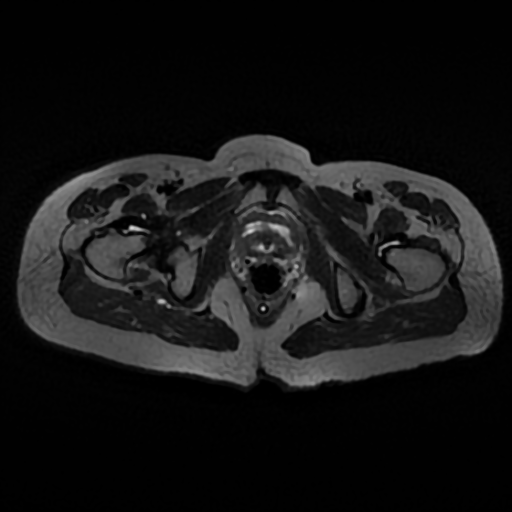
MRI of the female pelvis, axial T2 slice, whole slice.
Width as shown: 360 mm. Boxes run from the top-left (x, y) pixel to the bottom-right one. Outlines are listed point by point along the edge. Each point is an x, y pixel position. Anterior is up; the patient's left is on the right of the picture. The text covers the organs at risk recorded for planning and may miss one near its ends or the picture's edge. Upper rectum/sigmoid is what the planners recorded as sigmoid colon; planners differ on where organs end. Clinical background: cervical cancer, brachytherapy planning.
This image is taken about 2.5 cm caudal to the center of the femoral heads. The rectum measures 27 x 13 mm (width x depth).
Urinary bladder: outline 252,214 277,216 290,223 297,232 295,244 290,245 281,238 267,233 252,233 242,238 239,237 238,232 241,224.
The rectum lies at outline 250,294 264,300 269,300 279,295 283,296 284,299 279,306 271,311 263,312 259,310 248,300 247,297.